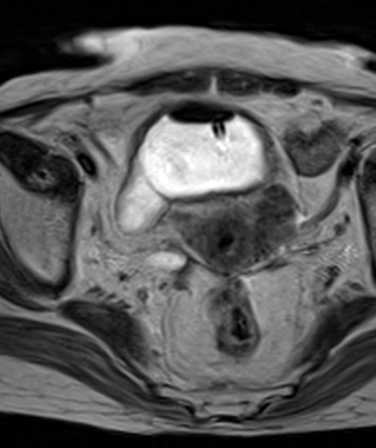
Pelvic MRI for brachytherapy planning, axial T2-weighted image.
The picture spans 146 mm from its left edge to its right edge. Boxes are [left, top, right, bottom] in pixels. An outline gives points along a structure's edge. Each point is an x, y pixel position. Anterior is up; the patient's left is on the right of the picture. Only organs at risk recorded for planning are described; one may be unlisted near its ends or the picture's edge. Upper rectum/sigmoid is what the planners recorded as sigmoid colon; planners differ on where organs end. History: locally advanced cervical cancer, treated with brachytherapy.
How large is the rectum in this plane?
The rectum measures 20 x 29 mm (width x depth).
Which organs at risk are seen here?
This slice includes the bladder and the rectum.
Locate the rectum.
Box [209, 279, 259, 352].
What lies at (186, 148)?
Bladder.
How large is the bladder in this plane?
The bladder is 56 x 37 mm in width and depth on this image.